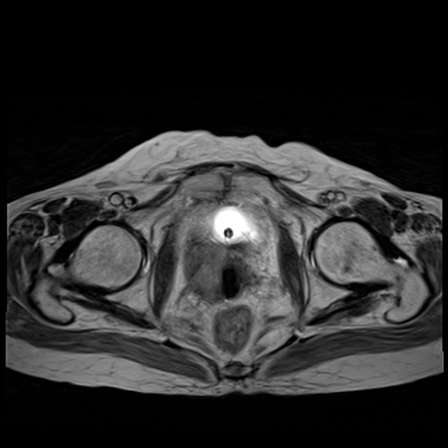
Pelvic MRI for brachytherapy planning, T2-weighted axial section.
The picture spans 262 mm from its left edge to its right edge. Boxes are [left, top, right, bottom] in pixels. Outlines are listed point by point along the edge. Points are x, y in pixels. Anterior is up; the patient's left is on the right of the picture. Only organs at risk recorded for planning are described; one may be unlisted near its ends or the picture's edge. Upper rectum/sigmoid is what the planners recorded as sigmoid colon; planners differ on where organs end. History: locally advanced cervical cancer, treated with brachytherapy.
The slice passes about 0.5 cm caudal to the center of the femoral heads. Organs at risk on this image: the urinary bladder and the rectum. The urinary bladder measures 3.6 x 2.3 cm (width x depth). The rectum is 2.4 x 2.9 cm in width and depth here.
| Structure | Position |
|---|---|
| urinary bladder | outline 224,205 235,205 249,213 256,223 256,234 248,240 235,242 203,238 198,231 200,220 209,209 |
| rectum | outline 228,305 247,307 252,318 249,325 249,336 245,345 234,353 224,352 213,342 213,326 216,322 216,315 220,310 |